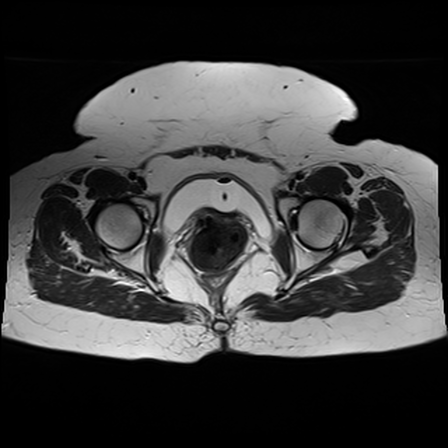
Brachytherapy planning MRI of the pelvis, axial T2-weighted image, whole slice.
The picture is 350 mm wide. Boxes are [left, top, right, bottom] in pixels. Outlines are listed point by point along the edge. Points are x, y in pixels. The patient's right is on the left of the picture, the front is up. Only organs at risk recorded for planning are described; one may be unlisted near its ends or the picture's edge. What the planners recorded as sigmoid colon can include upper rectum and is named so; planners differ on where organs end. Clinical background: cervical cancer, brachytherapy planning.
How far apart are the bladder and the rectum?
A gap of 30 mm separates the urinary bladder from the rectum on this image.
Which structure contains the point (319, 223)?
Left femoral head.
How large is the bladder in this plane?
The urinary bladder is 90 x 55 mm in width and depth on this image.
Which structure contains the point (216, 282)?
Rectum.
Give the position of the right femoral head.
Box [97, 204, 140, 248].
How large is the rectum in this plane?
The rectum measures 27 x 19 mm (width x depth).